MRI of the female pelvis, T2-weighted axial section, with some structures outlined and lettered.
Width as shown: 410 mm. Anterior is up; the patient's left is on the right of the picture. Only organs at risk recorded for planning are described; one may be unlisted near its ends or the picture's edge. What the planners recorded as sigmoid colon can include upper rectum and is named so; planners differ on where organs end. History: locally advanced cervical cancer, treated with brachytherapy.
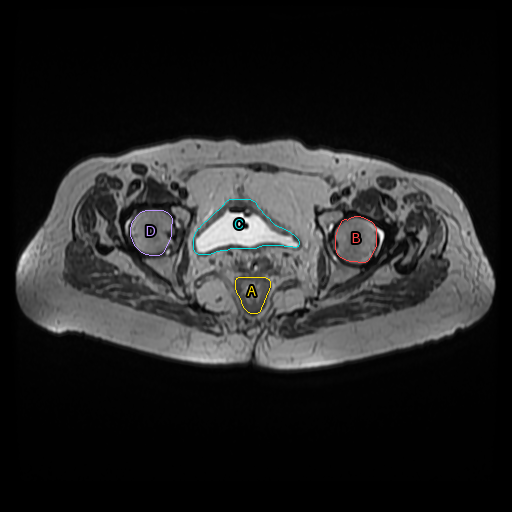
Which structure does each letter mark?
A: rectum
B: left femoral head
C: bladder
D: right femoral head
Level: near the center of the femoral heads. The bladder is 86 x 45 mm in width and depth on this image. The rectum measures 29 x 30 mm (width x depth).